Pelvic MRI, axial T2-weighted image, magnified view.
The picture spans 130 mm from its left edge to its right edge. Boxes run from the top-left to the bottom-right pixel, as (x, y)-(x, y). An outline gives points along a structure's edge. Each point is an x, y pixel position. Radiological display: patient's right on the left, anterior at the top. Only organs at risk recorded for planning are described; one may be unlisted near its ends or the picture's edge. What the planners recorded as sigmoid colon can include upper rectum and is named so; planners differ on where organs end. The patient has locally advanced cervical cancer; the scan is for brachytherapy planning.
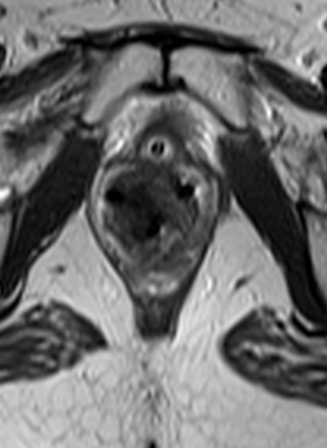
This slice includes the rectum. The rectum is 25 x 15 mm in width and depth here.
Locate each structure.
The rectum occupies box (129, 258)-(191, 295).